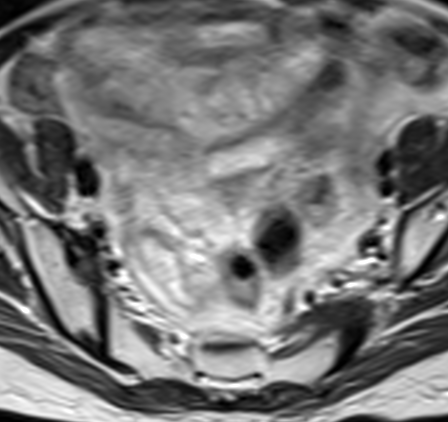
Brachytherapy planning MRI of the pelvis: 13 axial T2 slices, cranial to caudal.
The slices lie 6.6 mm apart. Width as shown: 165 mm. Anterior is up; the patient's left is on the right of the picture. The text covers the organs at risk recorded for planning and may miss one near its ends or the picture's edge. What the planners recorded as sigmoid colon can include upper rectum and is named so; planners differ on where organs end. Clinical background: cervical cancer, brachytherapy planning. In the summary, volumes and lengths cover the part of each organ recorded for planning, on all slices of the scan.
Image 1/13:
Organs at risk on this slice: the urinary bladder.
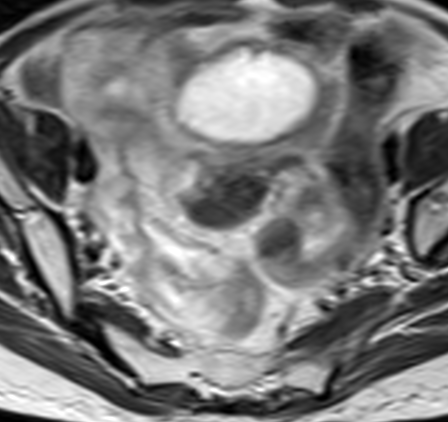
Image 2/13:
Organs at risk on this image: the urinary bladder. The urinary bladder is 55 x 39 mm in width and depth on this image.
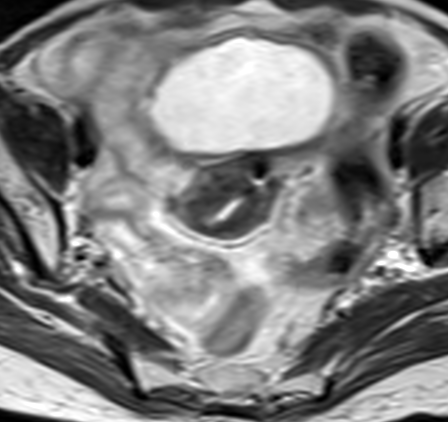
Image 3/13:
Organs at risk on this image: the urinary bladder and the upper rectum/sigmoid colon. The urinary bladder measures 73 x 43 mm (width x depth). The upper rectum/sigmoid colon lies across the midline. The upper rectum/sigmoid colon comes within 2 mm of the urinary bladder.
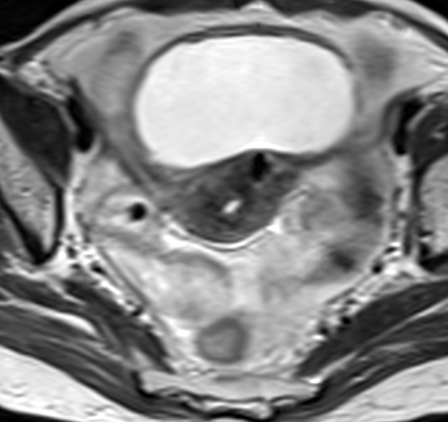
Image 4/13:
Organs at risk on this slice: the urinary bladder and the upper rectum/sigmoid colon. The urinary bladder measures 85 x 55 mm (width x depth). The upper rectum/sigmoid colon lies across the midline. The upper rectum/sigmoid colon comes within 2 mm of the urinary bladder.
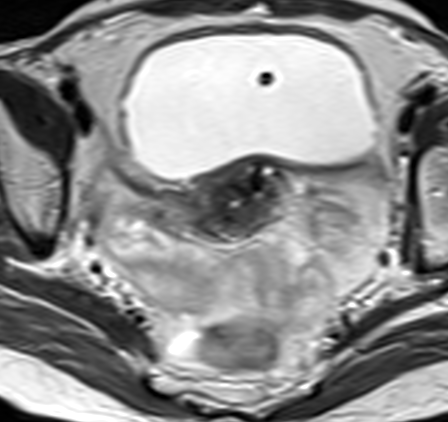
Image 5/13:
This slice includes the urinary bladder and the upper rectum/sigmoid colon. The urinary bladder is 97 x 57 mm in width and depth on this image. The upper rectum/sigmoid colon lies across the midline. The upper rectum/sigmoid colon lies 6 mm from the urinary bladder.
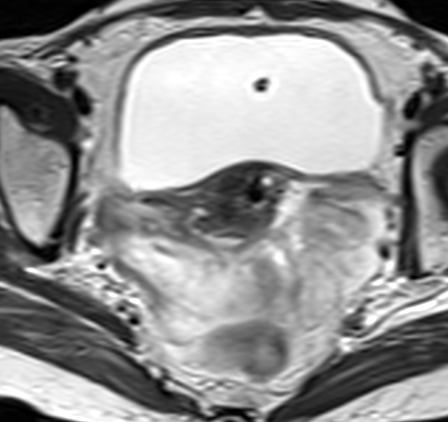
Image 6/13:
This slice includes the urinary bladder and the upper rectum/sigmoid colon. The urinary bladder measures 100 x 62 mm (width x depth). The upper rectum/sigmoid colon lies across the midline. The upper rectum/sigmoid colon comes within 3 mm of the urinary bladder.
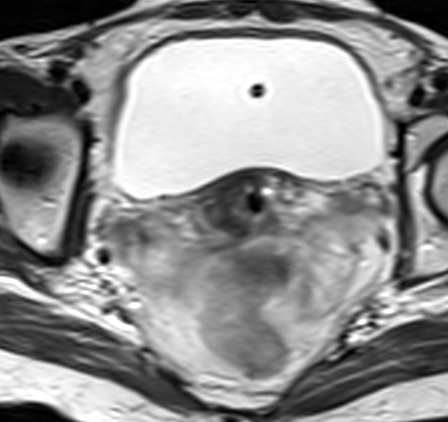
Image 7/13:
This slice includes the urinary bladder, the upper rectum/sigmoid colon and the right femoral head. The urinary bladder is 100 x 65 mm in width and depth on this image. The upper rectum/sigmoid colon is seen across the midline. The upper rectum/sigmoid colon lies 7 mm from the urinary bladder.
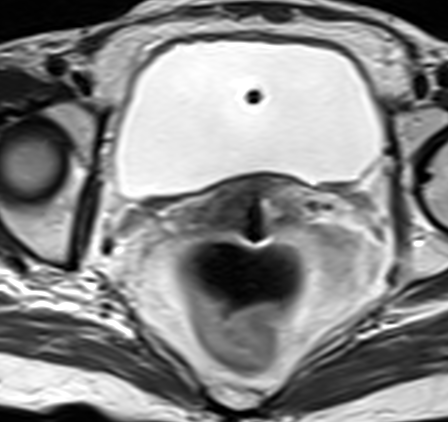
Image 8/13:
Organs at risk on this image: the urinary bladder and the rectum. The rectum is 47 x 46 mm in width and depth here.
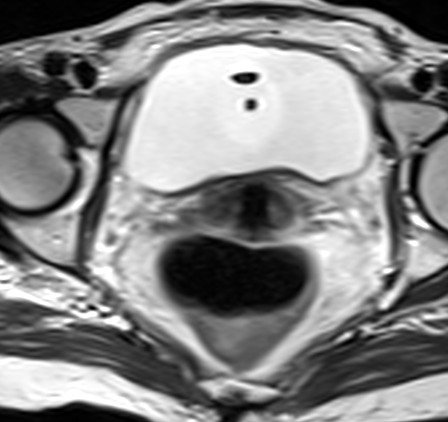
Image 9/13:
This slice includes the urinary bladder and the rectum. The urinary bladder measures 96 x 56 mm (width x depth). The rectum is 60 x 48 mm in width and depth here.
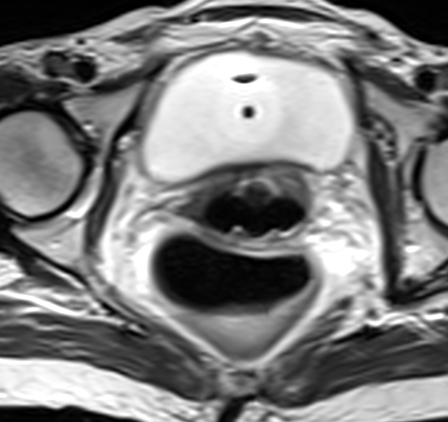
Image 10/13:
Organs at risk on this image: the urinary bladder and the rectum. The urinary bladder measures 77 x 49 mm (width x depth). The rectum measures 67 x 46 mm (width x depth). The urinary bladder and the rectum lie 19 mm apart at their closest.
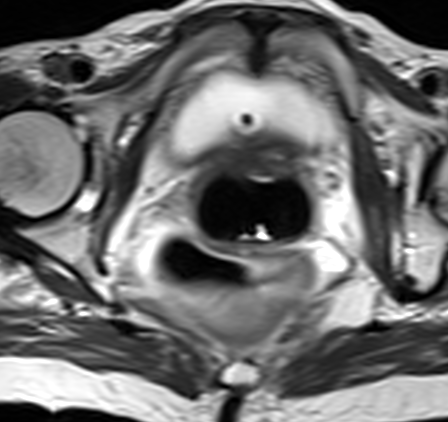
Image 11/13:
This slice includes the urinary bladder and the rectum. The urinary bladder and the rectum lie 23 mm apart at their closest.
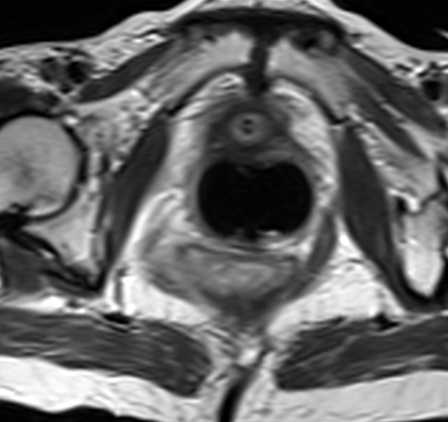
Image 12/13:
Organs at risk on this image: the rectum. The rectum is 42 x 24 mm in width and depth here.
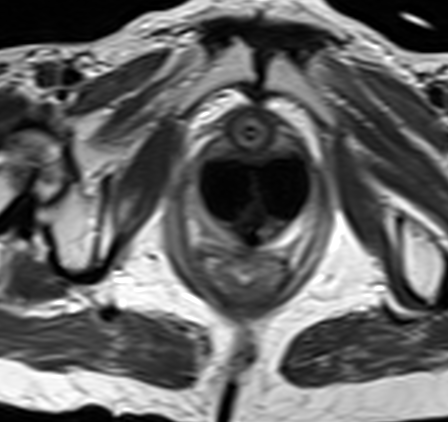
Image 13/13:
Organs at risk on this slice: the rectum.
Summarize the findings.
Urinary bladder, as recorded: about 247 mL, 7.3 cm tall. Rectum, recorded part: about 56 mL over 4.0 cm. The recorded part of the upper rectum/sigmoid colon is 3.6 cm tall, about 128 mL. The rectum is deepest on image 9 (48 mm front to back).